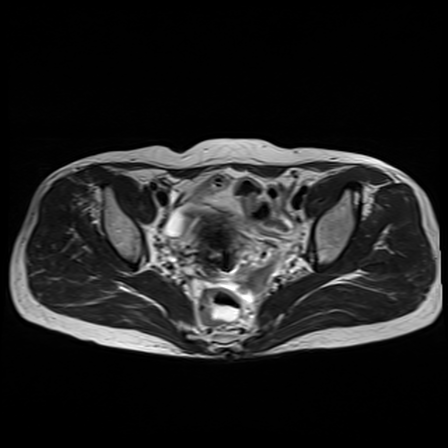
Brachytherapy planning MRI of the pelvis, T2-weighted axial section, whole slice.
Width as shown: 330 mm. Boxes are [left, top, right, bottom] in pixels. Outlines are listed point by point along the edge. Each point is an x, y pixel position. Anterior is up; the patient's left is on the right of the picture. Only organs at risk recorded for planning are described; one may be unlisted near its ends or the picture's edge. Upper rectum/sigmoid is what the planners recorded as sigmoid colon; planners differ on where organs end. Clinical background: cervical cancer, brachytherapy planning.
This image is taken about 3 cm cranial to the center of the femoral heads. Organs at risk on this image: the bladder and the rectum.
The bladder is seen at outline 216,175 223,175 227,179 227,184 220,189 214,189 209,184 209,179.
The rectum lies at outline 206,289 233,291 242,301 242,317 237,322 205,322 199,315 199,301.